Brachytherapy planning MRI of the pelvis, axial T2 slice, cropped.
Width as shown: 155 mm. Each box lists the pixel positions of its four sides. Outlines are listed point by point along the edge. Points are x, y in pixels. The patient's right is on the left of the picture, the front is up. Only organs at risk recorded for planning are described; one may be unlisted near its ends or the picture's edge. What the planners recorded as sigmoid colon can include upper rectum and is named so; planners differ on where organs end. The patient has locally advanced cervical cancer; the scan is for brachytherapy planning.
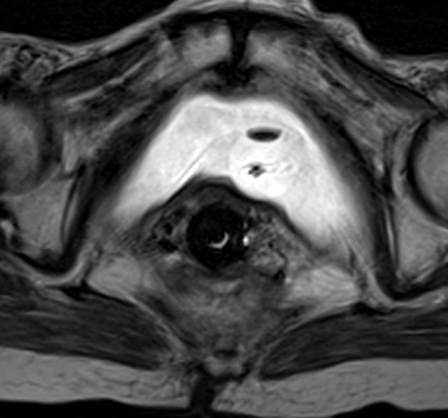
Organs at risk on this slice: the urinary bladder and the rectum. The rectum measures 4.1 x 3.0 cm (width x depth).
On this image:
- Urinary bladder: box left=106, top=71, right=363, bottom=255
- Rectum: box left=168, top=260, right=285, bottom=347